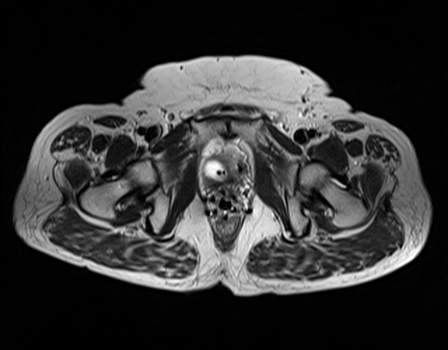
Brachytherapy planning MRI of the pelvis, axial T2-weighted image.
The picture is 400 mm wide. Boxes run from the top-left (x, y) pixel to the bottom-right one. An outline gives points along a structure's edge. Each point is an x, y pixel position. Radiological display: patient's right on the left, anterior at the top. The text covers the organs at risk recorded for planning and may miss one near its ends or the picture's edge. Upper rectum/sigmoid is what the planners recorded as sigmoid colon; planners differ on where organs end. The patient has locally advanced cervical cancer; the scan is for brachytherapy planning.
Level: about 2 cm below the center of the femoral heads. Organs at risk on this image: the bladder and the rectum. The bladder is 30 x 32 mm in width and depth on this image.
Bladder: outline 216,151 227,157 231,181 228,184 206,186 199,179 199,167 205,157.
Rectum: outline 234,216 241,219 238,226 228,235 221,234 216,228 216,224 219,221 227,221.